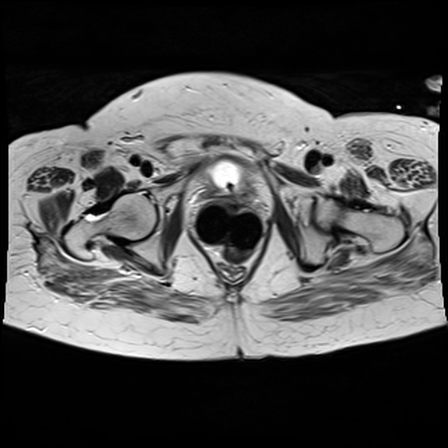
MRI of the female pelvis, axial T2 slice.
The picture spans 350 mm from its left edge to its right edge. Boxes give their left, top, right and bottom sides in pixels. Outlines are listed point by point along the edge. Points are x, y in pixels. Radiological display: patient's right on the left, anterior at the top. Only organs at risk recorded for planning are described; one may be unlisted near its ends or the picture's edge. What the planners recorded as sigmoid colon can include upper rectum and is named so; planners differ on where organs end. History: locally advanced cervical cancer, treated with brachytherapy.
The slice passes about 1.5 cm below the center of the femoral heads. The bladder is 42 x 33 mm in width and depth on this image. The rectum measures 24 x 14 mm (width x depth). A gap of 53 mm separates the bladder from the rectum on this image.
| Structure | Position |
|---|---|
| bladder | box left=200, top=158, right=252, bottom=199 |
| rectum | box left=216, top=266, right=245, bottom=283 |